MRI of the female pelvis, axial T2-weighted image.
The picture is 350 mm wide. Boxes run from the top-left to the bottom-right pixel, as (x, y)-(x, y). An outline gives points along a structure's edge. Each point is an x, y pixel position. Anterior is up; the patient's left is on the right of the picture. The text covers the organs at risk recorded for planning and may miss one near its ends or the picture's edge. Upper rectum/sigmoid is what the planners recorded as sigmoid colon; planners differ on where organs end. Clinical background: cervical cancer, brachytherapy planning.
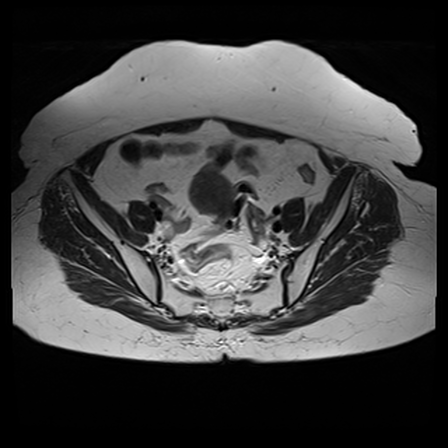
Level: about 7 cm above the center of the femoral heads.
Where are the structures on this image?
The upper rectum/sigmoid colon occupies outline (189, 244) (196, 244) (199, 249) (205, 249) (216, 244) (227, 245) (231, 249) (231, 255) (228, 258) (220, 256) (210, 259) (198, 270) (191, 270) (185, 266) (178, 255) (178, 251).